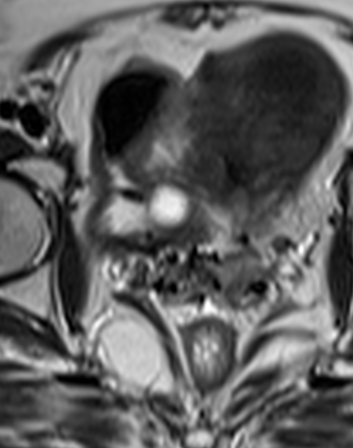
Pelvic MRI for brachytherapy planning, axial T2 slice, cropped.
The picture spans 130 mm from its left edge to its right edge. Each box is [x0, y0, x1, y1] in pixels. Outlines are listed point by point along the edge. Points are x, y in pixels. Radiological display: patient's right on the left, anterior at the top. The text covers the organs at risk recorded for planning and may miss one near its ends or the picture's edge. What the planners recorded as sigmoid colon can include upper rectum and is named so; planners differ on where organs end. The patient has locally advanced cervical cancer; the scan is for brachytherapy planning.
The urinary bladder and the rectum lie 30 mm apart at their closest.
On this image:
- Urinary bladder: box [82, 58, 196, 254]
- Rectum: box [180, 320, 237, 390]